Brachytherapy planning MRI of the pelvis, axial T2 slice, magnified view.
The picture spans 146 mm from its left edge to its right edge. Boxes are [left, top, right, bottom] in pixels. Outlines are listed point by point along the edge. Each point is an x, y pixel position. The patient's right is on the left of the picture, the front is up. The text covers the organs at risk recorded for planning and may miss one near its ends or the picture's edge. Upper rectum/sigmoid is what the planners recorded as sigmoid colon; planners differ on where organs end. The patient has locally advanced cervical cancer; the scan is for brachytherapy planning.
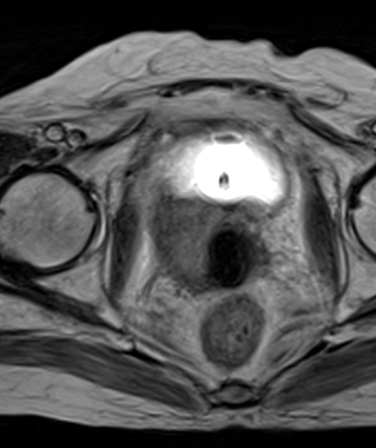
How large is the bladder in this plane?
The bladder measures 54 x 34 mm (width x depth).
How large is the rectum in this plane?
The rectum is 25 x 29 mm in width and depth here.
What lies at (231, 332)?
Rectum.
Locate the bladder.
Box [150, 125, 288, 212].
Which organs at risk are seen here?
This slice includes the bladder and the rectum.